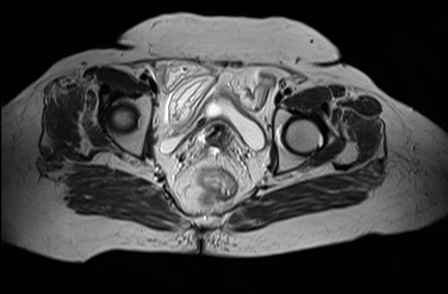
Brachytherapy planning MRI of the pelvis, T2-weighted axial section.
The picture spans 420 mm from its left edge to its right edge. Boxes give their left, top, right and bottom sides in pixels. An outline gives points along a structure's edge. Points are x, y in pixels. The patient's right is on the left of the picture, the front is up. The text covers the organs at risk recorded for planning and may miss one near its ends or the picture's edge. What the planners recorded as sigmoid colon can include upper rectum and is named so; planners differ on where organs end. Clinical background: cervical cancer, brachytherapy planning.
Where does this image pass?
Level: about 1.5 cm above the center of the femoral heads.
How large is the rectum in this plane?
The rectum measures 37 x 35 mm (width x depth).
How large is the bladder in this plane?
The urinary bladder measures 100 x 56 mm (width x depth).
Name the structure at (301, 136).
Left femoral head.
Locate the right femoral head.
Outline (122, 108) (125, 108) (132, 114) (132, 121) (128, 125) (116, 126) (112, 122) (112, 115) (116, 111).
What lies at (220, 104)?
Urinary bladder.